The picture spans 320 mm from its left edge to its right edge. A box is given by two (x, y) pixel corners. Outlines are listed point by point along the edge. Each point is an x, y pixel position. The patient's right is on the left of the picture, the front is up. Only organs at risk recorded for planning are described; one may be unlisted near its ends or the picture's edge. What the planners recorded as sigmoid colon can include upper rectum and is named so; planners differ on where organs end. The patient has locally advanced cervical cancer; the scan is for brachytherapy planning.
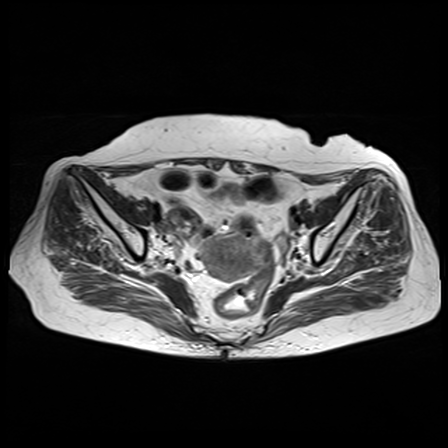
Pelvic MRI for brachytherapy planning, axial T2-weighted image, full field of view.
This image is taken about 4.5 cm above the center of the femoral heads. This slice includes the upper rectum/sigmoid.
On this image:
- Upper rectum/sigmoid: box (214, 263)-(273, 318)